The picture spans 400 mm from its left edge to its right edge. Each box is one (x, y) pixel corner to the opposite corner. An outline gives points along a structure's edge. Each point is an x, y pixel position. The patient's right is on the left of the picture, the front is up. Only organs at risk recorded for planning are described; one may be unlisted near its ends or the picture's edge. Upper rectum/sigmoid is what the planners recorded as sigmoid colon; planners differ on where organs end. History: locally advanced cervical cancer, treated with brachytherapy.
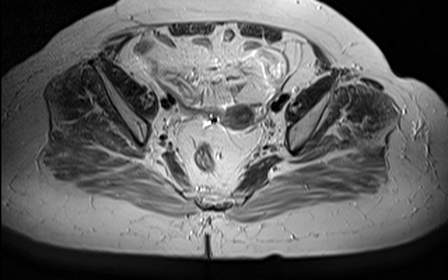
Pelvic MRI for brachytherapy planning, axial T2 slice, whole slice.
The slice passes about 4 cm cranial to the center of the femoral heads. Organs at risk on this image: the rectum. The rectum is 1.5 x 2.6 cm in width and depth here.
The rectum is seen at box (196, 143) to (212, 171).